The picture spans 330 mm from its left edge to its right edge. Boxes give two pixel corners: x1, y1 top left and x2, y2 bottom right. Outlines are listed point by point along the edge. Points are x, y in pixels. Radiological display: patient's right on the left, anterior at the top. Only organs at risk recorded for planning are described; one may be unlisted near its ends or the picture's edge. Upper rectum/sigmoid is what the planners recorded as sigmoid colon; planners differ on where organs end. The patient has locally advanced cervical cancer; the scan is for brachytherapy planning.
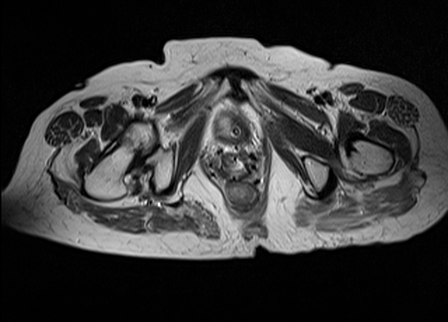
MRI of the female pelvis, T2-weighted axial section, full field of view.
Level: about 3 cm below the center of the femoral heads. Organs at risk on this image: the bladder and the rectum. The bladder is 26 x 25 mm in width and depth on this image.
The bladder occupies outline 223,111 237,111 242,116 249,130 245,142 221,143 216,137 216,121.
The rectum lies at outline 234,179 252,184 255,186 255,196 244,209 235,207 227,193 227,186.